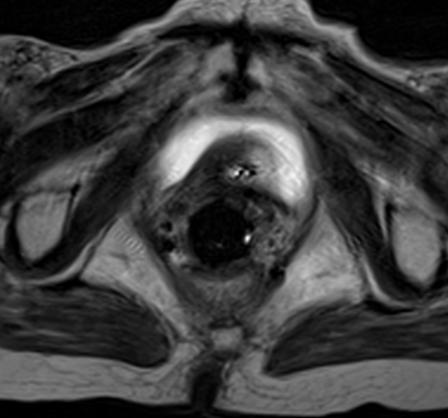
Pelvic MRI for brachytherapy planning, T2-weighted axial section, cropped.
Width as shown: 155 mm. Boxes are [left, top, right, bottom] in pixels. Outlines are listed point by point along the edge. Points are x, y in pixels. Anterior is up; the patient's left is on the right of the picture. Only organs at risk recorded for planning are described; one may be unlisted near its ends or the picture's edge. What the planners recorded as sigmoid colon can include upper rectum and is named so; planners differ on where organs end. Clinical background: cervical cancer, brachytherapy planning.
The rectum measures 3.3 x 2.0 cm (width x depth).
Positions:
- Bladder: box [147, 114, 311, 210]
- Rectum: box [173, 260, 266, 318]